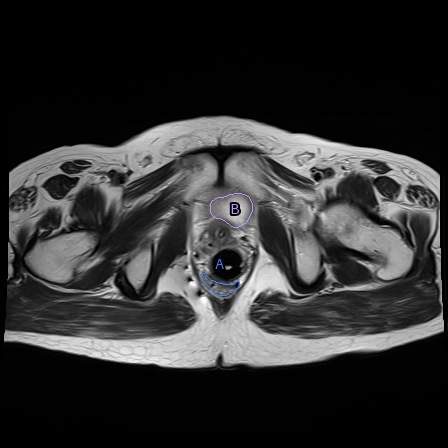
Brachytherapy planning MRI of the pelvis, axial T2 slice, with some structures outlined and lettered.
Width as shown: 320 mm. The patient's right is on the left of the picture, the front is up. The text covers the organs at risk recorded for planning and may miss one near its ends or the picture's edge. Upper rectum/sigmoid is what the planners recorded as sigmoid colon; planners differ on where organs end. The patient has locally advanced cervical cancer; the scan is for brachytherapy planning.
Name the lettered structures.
A: rectum
B: urinary bladder
The slice passes about 3 cm caudal to the center of the femoral heads. The rectum measures 2.8 x 1.6 cm (width x depth).